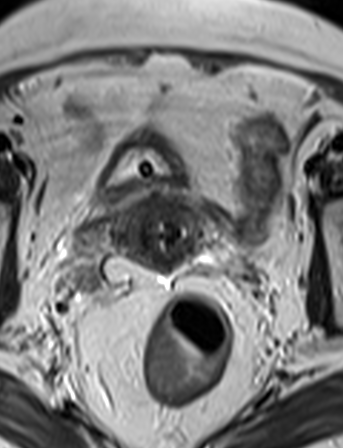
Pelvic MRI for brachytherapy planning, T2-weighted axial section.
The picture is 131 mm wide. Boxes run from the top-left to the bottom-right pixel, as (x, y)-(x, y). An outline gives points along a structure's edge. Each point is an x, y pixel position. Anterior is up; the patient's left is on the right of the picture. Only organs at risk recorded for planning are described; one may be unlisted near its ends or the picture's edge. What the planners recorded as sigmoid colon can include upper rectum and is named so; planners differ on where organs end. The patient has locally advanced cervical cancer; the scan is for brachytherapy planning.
This slice includes the urinary bladder and the rectum. The urinary bladder is 35 x 28 mm in width and depth on this image.
Urinary bladder: box (97, 126)-(188, 199).
The rectum lies at box (146, 292)-(234, 406).